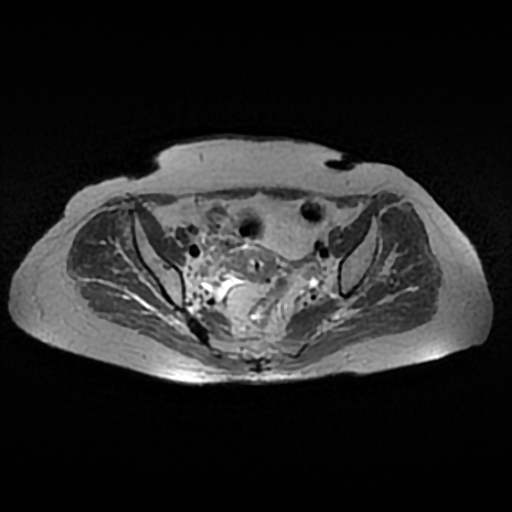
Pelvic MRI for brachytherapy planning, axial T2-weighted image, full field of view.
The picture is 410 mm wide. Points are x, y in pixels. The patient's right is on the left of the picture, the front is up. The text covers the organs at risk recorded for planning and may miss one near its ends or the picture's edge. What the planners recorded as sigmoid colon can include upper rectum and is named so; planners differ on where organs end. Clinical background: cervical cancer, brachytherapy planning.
This image is taken about 4.5 cm cranial to the center of the femoral heads. The upper rectum/sigmoid lies across the midline.
The upper rectum/sigmoid is seen at (259, 315).